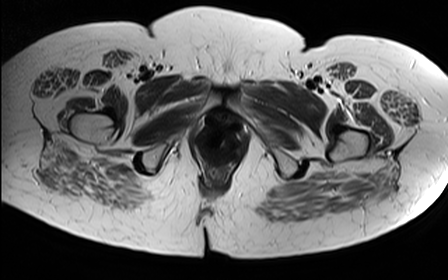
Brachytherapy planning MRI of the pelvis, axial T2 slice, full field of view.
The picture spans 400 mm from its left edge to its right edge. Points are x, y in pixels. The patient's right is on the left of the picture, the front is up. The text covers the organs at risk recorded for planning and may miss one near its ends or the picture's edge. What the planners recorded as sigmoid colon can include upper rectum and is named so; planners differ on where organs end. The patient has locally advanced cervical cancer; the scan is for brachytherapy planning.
This image is taken about 4 cm below the center of the femoral heads. This slice includes the rectum. The rectum is 18 x 14 mm in width and depth here.
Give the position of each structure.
The rectum is seen at (216, 175).